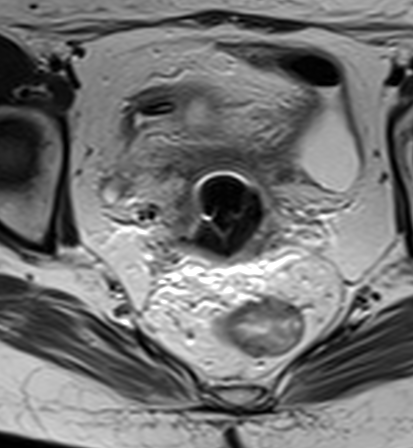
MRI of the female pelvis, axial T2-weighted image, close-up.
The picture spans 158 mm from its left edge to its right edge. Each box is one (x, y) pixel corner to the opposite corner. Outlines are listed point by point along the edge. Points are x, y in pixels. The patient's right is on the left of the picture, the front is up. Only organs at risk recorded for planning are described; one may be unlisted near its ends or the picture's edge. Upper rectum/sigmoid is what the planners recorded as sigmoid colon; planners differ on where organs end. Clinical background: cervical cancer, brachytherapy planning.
The bladder is 9.1 x 5.8 cm in width and depth on this image. The rectum is 3.0 x 2.3 cm in width and depth here.
Positions:
- Bladder: box (125, 39) to (363, 191)
- Rectum: box (225, 297) to (302, 357)